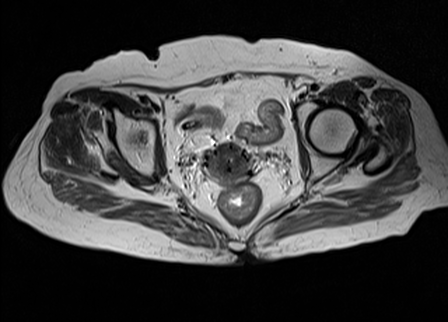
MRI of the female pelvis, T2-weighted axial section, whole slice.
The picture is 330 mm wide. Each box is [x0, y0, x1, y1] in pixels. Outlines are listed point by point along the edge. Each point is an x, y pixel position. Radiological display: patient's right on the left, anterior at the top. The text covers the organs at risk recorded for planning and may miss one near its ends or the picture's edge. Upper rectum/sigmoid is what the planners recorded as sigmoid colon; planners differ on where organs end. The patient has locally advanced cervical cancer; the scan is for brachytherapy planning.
This image is taken about 0.5 cm above the center of the femoral heads. Organs at risk on this image: the urinary bladder, the rectum and the left femoral head. The urinary bladder is 26 x 13 mm in width and depth on this image. The rectum is 33 x 34 mm in width and depth here. The urinary bladder and the rectum lie 46 mm apart at their closest.
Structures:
- Urinary bladder: outline 188,115 207,115 212,119 212,125 195,132 181,132 178,125
- Rectum: outline 238,182 254,182 261,189 261,207 242,227 231,226 221,216 217,205 219,196
- Left femoral head: outline 325,111 340,111 352,122 350,136 335,153 325,153 311,142 312,122